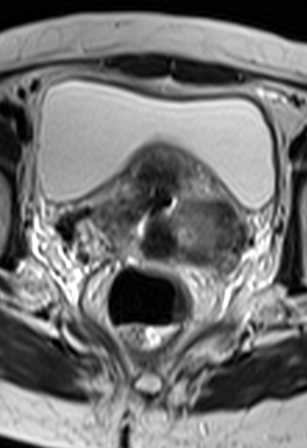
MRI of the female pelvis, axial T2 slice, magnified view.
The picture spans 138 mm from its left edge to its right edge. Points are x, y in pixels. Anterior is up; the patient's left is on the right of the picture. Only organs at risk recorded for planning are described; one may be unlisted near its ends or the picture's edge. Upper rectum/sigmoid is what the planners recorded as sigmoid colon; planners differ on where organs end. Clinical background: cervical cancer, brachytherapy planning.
This slice includes the bladder and the rectum. The rectum measures 36 x 39 mm (width x depth).
The bladder is seen at (90, 126).
The rectum lies at (148, 307).